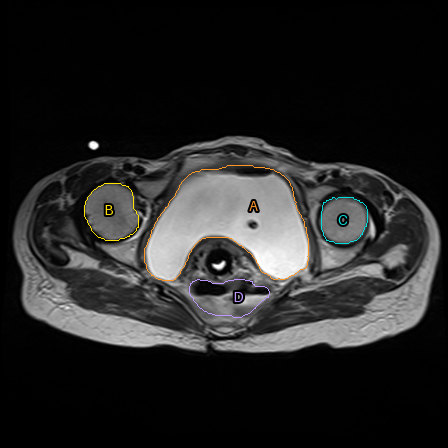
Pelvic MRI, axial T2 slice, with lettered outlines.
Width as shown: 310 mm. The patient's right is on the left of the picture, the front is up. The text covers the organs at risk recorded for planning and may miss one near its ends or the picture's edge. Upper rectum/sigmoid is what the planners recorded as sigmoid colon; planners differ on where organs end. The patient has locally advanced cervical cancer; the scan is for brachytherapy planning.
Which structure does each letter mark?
A: urinary bladder
B: right femoral head
C: left femoral head
D: rectum
The slice passes about 0.5 cm cranial to the center of the femoral heads. The urinary bladder measures 114 x 80 mm (width x depth). A gap of 7 mm separates the urinary bladder from the rectum on this image.